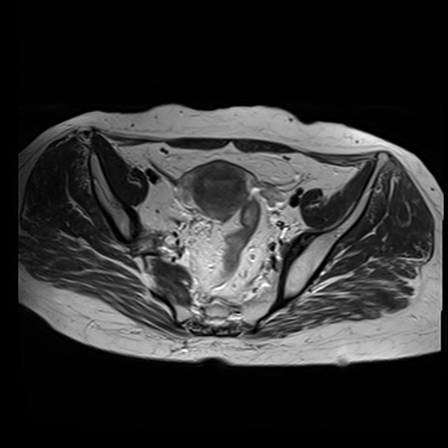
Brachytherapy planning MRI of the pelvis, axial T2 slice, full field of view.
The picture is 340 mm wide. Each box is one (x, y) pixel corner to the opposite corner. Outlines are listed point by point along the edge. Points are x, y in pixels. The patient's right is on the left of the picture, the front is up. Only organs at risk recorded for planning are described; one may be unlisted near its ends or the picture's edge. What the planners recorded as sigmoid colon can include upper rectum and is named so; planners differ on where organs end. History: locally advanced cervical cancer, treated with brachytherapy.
Level: about 4.5 cm cranial to the center of the femoral heads. Organs at risk on this image: the upper rectum/sigmoid colon. The upper rectum/sigmoid colon lies to the patient's left of the midline.
On this image:
- Upper rectum/sigmoid colon: outline 252,200 259,209 259,217 252,233 238,251 235,265 231,269 226,269 221,263 226,238 242,227 242,212